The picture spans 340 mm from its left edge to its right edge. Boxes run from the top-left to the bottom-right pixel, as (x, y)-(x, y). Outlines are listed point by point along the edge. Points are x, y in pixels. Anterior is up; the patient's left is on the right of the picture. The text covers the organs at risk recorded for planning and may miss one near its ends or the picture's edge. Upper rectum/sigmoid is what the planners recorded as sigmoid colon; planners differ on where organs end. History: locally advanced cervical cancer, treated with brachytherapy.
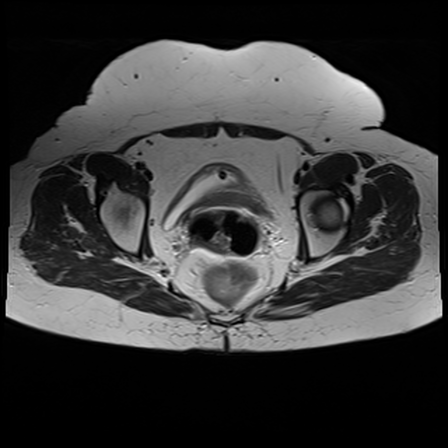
Pelvic MRI for brachytherapy planning, T2-weighted axial section, whole slice.
This image is taken about 2 cm cranial to the center of the femoral heads. The bladder measures 8.5 x 5.2 cm (width x depth). The rectum is 4.0 x 3.2 cm in width and depth here.
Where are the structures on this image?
The bladder is seen at outline (206, 163) (227, 163) (240, 168) (265, 200) (272, 214) (265, 217) (241, 206) (200, 203) (186, 209) (178, 217) (175, 224) (170, 230) (165, 230) (161, 226) (161, 220) (168, 203) (189, 178).
The rectum occupies box (206, 262)-(258, 303).
The left femoral head lies at box (318, 200)-(338, 227).